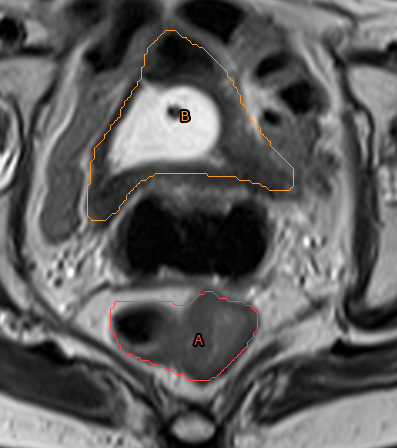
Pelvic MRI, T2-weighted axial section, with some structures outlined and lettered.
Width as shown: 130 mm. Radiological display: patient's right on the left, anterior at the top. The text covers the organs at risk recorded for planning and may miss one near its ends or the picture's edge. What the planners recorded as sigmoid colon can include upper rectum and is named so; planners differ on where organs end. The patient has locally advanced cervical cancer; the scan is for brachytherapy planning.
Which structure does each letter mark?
A: rectum
B: urinary bladder
The rectum is 48 x 30 mm in width and depth here.